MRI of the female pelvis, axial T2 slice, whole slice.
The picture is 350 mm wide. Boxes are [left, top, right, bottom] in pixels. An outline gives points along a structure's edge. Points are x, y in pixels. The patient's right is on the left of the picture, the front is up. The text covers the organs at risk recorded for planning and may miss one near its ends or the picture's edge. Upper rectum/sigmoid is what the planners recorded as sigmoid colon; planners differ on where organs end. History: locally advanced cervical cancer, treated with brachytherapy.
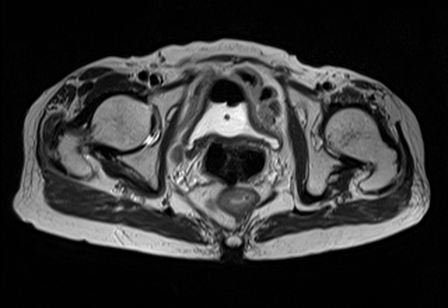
This image is taken about 1 cm below the center of the femoral heads. The urinary bladder measures 7.5 x 6.0 cm (width x depth). The rectum is 3.1 x 2.5 cm in width and depth here. The urinary bladder and the rectum lie 37 mm apart at their closest.
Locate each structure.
The urinary bladder lies at outline 217,79 230,79 245,88 255,125 279,139 279,147 238,135 212,135 202,140 191,154 185,153 185,135 191,129 210,86.
Rectum: outline 227,189 254,191 256,193 256,202 242,220 235,220 219,206 219,198.